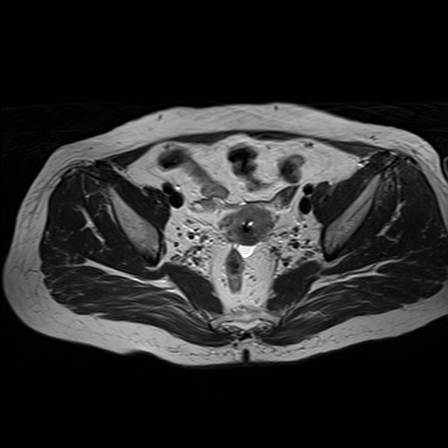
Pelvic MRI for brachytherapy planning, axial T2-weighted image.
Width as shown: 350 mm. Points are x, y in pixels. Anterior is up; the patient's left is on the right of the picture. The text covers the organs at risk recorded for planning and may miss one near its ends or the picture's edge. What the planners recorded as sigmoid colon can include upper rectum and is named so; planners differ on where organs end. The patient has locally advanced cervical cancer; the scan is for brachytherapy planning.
Level: about 4.5 cm above the center of the femoral heads. Organs at risk on this image: the upper rectum/sigmoid colon. The upper rectum/sigmoid colon lies to the patient's right of the midline.
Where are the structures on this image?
The upper rectum/sigmoid colon is seen at (234, 261).